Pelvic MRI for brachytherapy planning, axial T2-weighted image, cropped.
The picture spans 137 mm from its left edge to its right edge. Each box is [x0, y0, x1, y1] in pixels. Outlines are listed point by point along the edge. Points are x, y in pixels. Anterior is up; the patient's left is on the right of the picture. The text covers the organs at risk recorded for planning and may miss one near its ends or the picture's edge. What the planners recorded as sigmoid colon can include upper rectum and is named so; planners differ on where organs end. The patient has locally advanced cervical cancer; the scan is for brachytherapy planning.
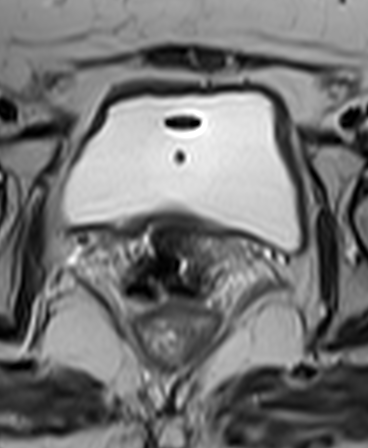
Organs at risk on this slice: the bladder and the rectum. The bladder is 93 x 66 mm in width and depth on this image. The rectum is 30 x 22 mm in width and depth here.
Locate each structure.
The bladder occupies outline 132,79 262,82 283,103 287,142 308,209 304,244 297,251 276,251 192,216 153,216 103,230 68,227 61,220 61,195 72,160 103,100.
The rectum occupies outline 174,308 209,311 216,325 177,364 160,364 146,350 139,336 139,322 149,311.